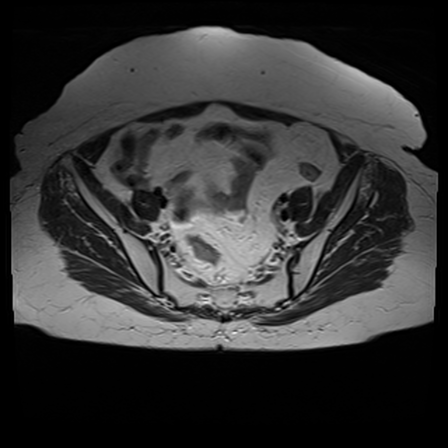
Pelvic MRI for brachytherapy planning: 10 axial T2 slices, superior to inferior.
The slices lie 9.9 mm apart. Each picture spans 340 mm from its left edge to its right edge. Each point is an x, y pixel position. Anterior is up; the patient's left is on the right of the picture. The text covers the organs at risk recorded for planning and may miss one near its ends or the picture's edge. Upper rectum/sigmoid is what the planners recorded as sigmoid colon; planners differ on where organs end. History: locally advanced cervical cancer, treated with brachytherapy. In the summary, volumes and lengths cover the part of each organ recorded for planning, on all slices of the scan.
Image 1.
Level: about 7 cm cranial to the center of the femoral heads. Points: upper rectum/sigmoid (196, 244). The upper rectum/sigmoid is seen to the patient's right of the midline.
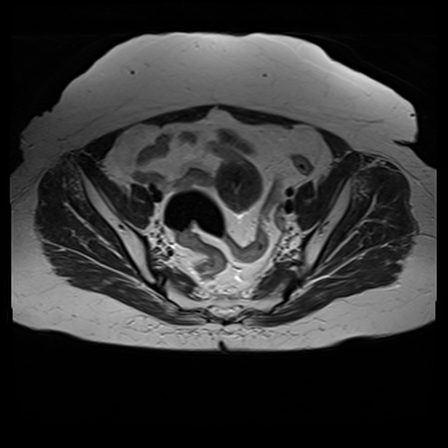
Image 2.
Level: about 6 cm above the center of the femoral heads. Points: upper rectum/sigmoid (217, 261). The upper rectum/sigmoid lies to the patient's right of the midline.
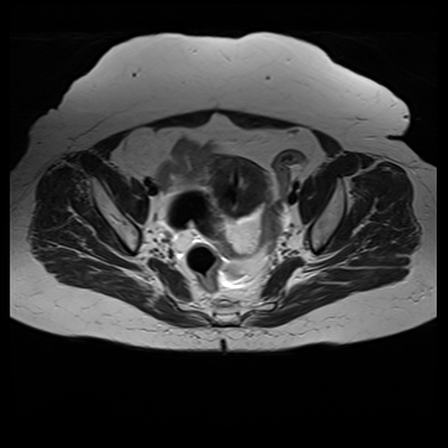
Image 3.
The slice passes about 5 cm cranial to the center of the femoral heads. Points: upper rectum/sigmoid (203, 261). The upper rectum/sigmoid is seen to the patient's right of the midline.
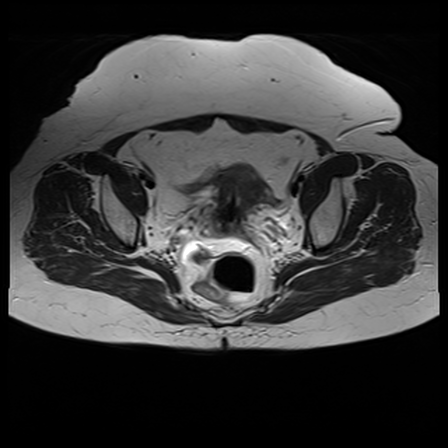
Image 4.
The slice passes about 4 cm above the center of the femoral heads. Points: upper rectum/sigmoid (221, 277). The upper rectum/sigmoid lies across the midline.
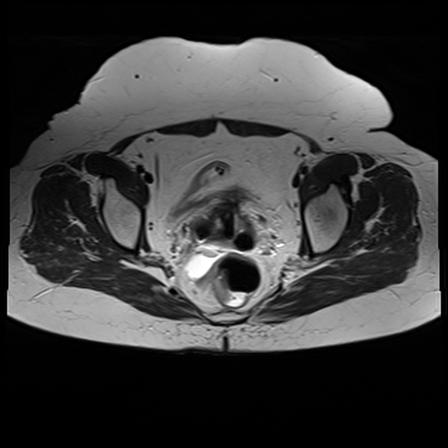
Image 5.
This image is taken about 3 cm cranial to the center of the femoral heads. Points: urinary bladder (226, 195), rectum (235, 279). The urinary bladder is 60 x 41 mm in width and depth on this image.
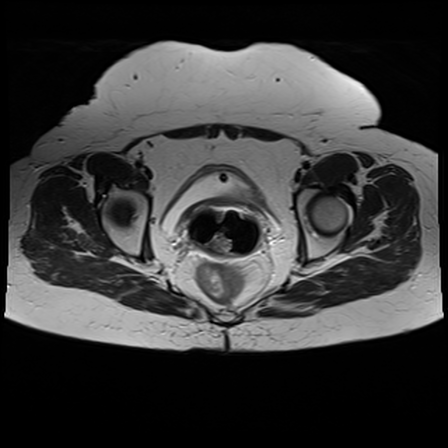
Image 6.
This image is taken about 2 cm cranial to the center of the femoral heads. Points: urinary bladder (214, 179), rectum (220, 282), left femoral head (328, 213). The urinary bladder measures 92 x 57 mm (width x depth).
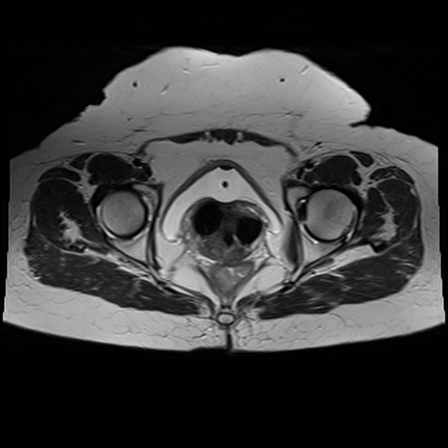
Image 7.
This image is taken about 1 cm cranial to the center of the femoral heads. Points: urinary bladder (226, 181), rectum (227, 276), right femoral head (122, 213), left femoral head (329, 213). The urinary bladder is 94 x 63 mm in width and depth on this image. The rectum measures 32 x 24 mm (width x depth).
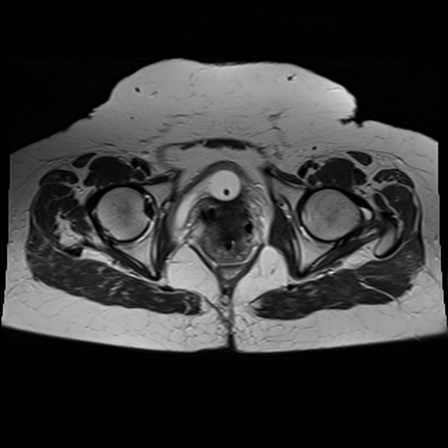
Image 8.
This image is taken near the center of the femoral heads. Points: urinary bladder (226, 181), rectum (226, 272), right femoral head (121, 213), left femoral head (329, 214). The rectum is 23 x 13 mm in width and depth here.
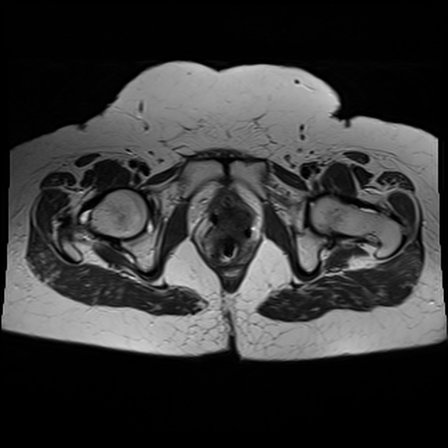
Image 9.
Level: about 1 cm caudal to the center of the femoral heads. Points: rectum (228, 273).
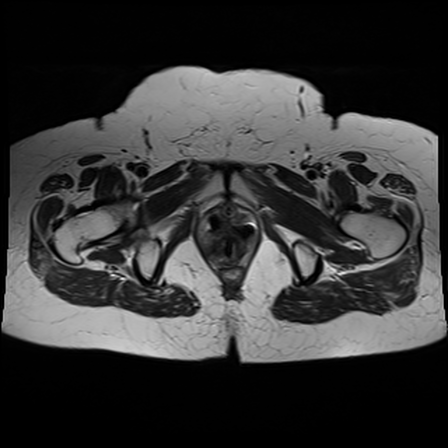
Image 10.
The slice passes about 2 cm below the center of the femoral heads. Points: rectum (233, 275).
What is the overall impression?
The urinary bladder takes up about 67 mL and is 4.6 cm tall as recorded. The recorded part of the rectum is 6.6 cm tall, about 38 mL. Upper rectum/sigmoid, recorded part: about 31 mL over 3.3 cm in height. The rectum is deepest on image 5 (41 mm front to back). The femoral heads are widest near image 8.